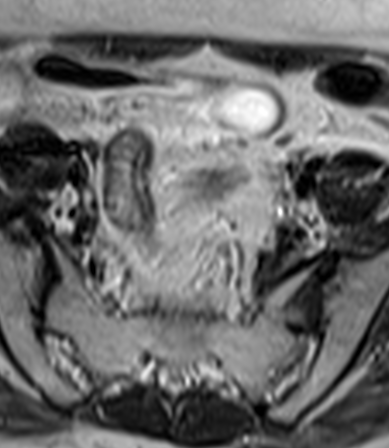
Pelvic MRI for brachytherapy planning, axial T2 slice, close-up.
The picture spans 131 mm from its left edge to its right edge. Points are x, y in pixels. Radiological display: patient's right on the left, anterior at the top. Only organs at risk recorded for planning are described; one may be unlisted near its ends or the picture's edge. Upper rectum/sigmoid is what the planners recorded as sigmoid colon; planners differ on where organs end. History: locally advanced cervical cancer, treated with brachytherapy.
The upper rectum/sigmoid is seen to the patient's right of the midline.
On this image:
- Upper rectum/sigmoid: (128, 197)